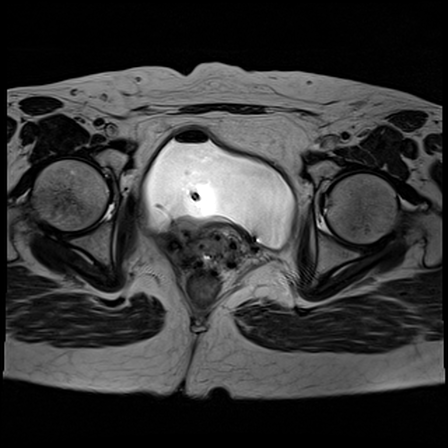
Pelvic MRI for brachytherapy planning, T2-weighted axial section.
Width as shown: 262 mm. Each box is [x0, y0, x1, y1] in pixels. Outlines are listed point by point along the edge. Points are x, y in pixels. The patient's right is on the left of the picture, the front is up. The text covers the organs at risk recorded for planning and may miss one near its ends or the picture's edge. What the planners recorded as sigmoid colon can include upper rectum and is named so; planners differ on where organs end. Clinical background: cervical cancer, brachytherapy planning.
Level: near the widest part of the femoral heads. Organs at risk on this image: the bladder, the rectum and both femoral heads. The rectum measures 20 x 25 mm (width x depth). A gap of 26 mm separates the bladder from the rectum on this image.
Structures:
- Bladder: box [137, 125, 299, 250]
- Rectum: box [186, 263, 220, 304]
- Right femoral head: box [32, 161, 108, 231]
- Left femoral head: box [325, 174, 394, 243]